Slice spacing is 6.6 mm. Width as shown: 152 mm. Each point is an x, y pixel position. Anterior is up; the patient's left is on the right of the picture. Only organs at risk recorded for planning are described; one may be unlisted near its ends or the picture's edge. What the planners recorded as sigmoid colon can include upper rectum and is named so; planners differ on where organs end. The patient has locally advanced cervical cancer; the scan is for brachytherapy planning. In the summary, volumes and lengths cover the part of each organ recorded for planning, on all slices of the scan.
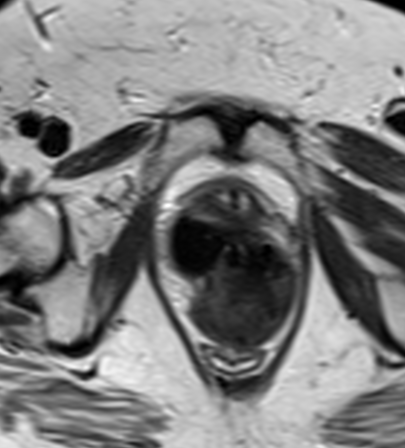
Pelvic MRI: 10 axial T2 slices, caudal to cranial.
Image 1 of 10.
Points: rectum (225, 359). The rectum is 2.1 x 1.0 cm in width and depth here.
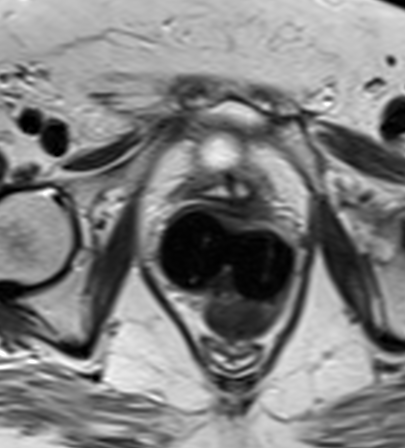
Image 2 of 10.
Points: urinary bladder (222, 149), rectum (216, 356). The urinary bladder measures 2.3 x 2.5 cm (width x depth).
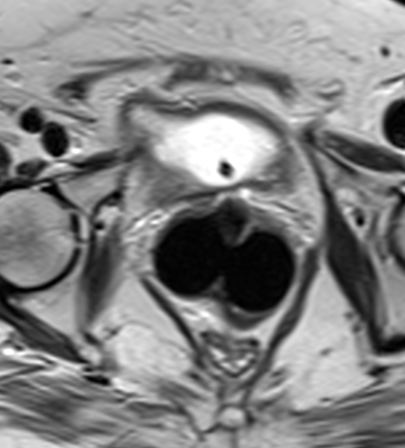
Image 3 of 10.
Points: urinary bladder (204, 149), rectum (231, 359). The rectum measures 2.2 x 1.6 cm (width x depth). The urinary bladder and the rectum lie 53 mm apart at their closest.
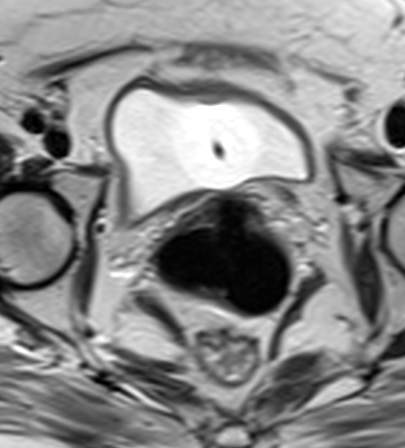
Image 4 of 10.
Points: urinary bladder (175, 138), rectum (231, 359). The rectum is 2.3 x 1.9 cm in width and depth here.
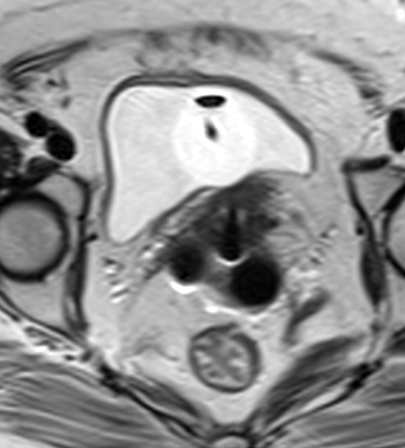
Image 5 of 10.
Points: urinary bladder (167, 138), rectum (228, 361). The rectum is 2.5 x 2.5 cm in width and depth here.
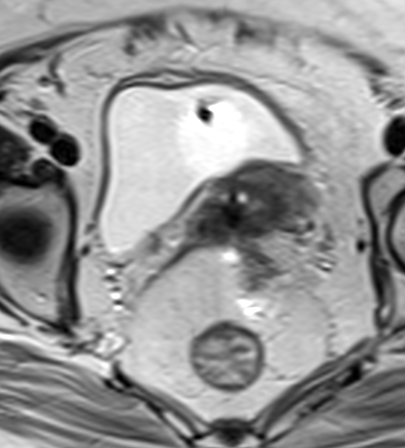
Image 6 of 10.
Points: urinary bladder (161, 132), rectum (228, 356).
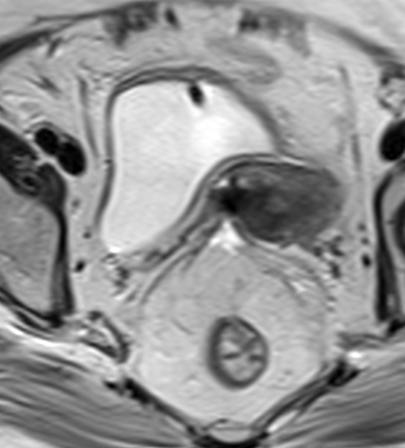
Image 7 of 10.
Points: urinary bladder (167, 129), rectum (236, 353).
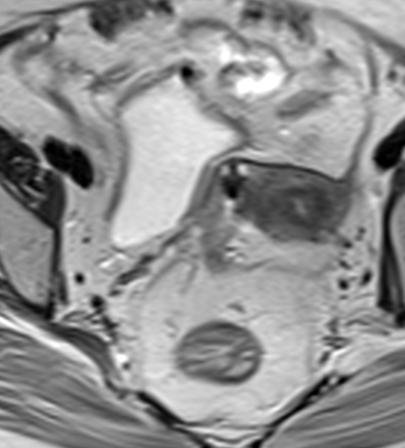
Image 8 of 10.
Points: urinary bladder (167, 126), rectum (225, 353). The urinary bladder measures 5.3 x 6.8 cm (width x depth). The rectum is 3.1 x 2.3 cm in width and depth here.
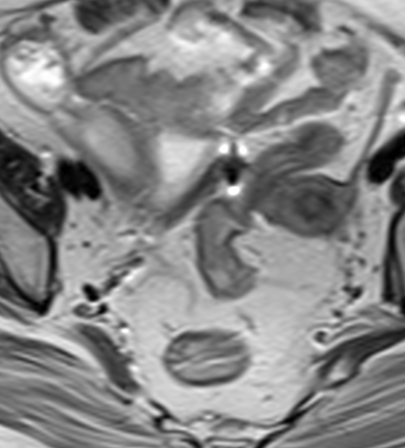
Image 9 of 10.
Points: urinary bladder (178, 149), rectum (199, 359), upper rectum/sigmoid (213, 234). The urinary bladder is 2.2 x 3.5 cm in width and depth on this image. The rectum measures 3.2 x 2.3 cm (width x depth). The upper rectum/sigmoid lies across the midline.
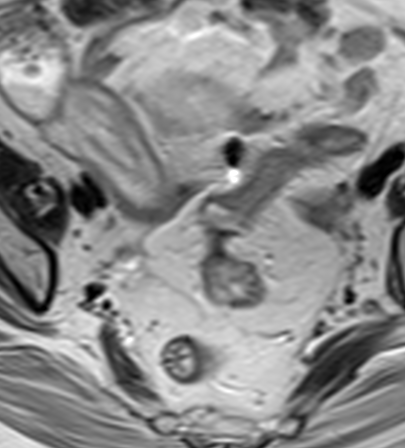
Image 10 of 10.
Points: upper rectum/sigmoid (part 1) (184, 359), upper rectum/sigmoid (part 2) (231, 216). This slice cuts the upper rectum/sigmoid in two places.
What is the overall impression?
Urinary bladder, as recorded: about 113 mL, 5.3 cm tall. The recorded part of the rectum is 5.6 cm tall, about 22 mL. Upper rectum/sigmoid, recorded part: about 17 mL over 1.3 cm in height. The rectum is deepest on image 5 (25 mm front to back).